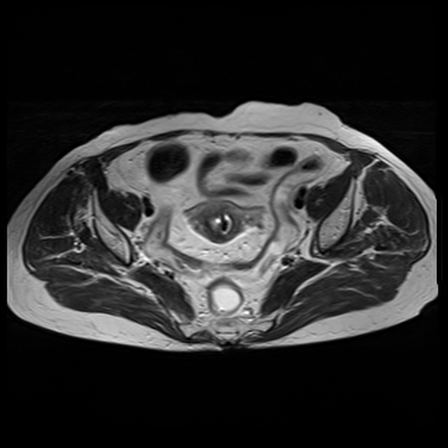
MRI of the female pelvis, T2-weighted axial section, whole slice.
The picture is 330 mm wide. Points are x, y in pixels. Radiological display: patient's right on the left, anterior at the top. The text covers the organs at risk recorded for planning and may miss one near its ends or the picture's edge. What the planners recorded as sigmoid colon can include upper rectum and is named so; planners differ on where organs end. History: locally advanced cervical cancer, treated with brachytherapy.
The slice passes about 4 cm above the center of the femoral heads. Organs at risk on this image: the rectum. The rectum measures 2.5 x 2.9 cm (width x depth).
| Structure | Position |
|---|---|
| rectum | (224, 297) |